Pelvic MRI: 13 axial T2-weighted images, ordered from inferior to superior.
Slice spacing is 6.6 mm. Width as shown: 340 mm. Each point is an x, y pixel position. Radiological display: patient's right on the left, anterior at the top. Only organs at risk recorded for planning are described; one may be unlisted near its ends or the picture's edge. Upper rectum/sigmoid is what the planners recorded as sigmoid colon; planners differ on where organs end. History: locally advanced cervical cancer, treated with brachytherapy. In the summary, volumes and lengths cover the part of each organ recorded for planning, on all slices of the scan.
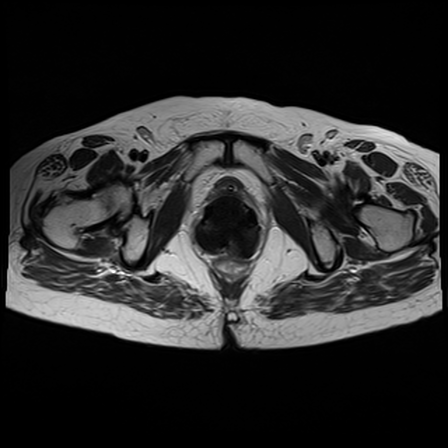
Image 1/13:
The slice passes about 2.5 cm caudal to the center of the femoral heads. Points: rectum (230, 268).
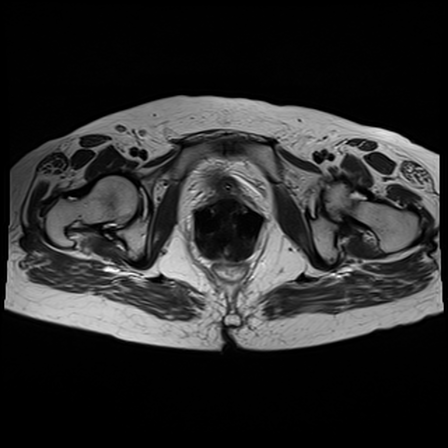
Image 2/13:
The slice passes about 2 cm caudal to the center of the femoral heads. Points: rectum (228, 273).
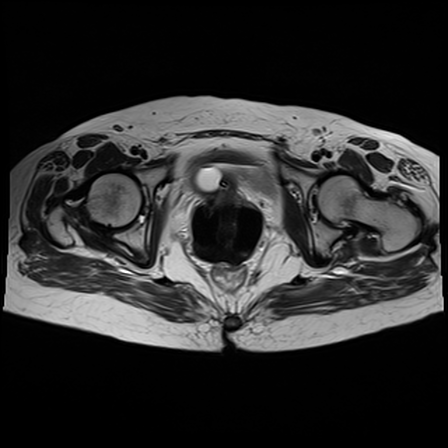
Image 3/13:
Level: about 1.5 cm caudal to the center of the femoral heads. Points: urinary bladder (209, 172), rectum (228, 280).
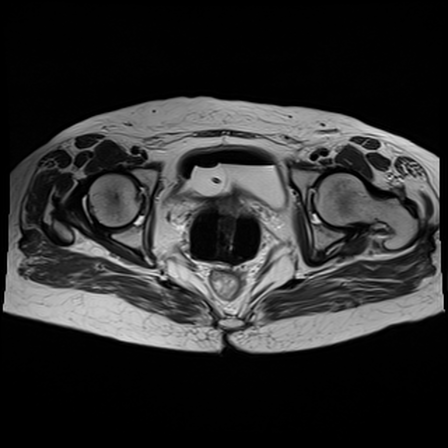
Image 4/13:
Level: about 0.5 cm below the center of the femoral heads. Points: urinary bladder (216, 170), rectum (226, 283), right femoral head (112, 200). The urinary bladder is 97 x 49 mm in width and depth on this image.
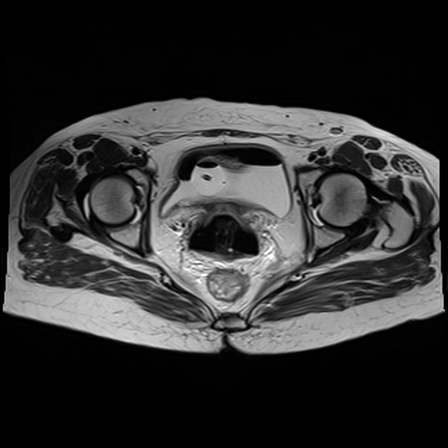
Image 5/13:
The slice passes near the center of the femoral heads. Points: urinary bladder (255, 175), rectum (224, 284), right femoral head (111, 200), left femoral head (342, 198). The urinary bladder measures 102 x 57 mm (width x depth).
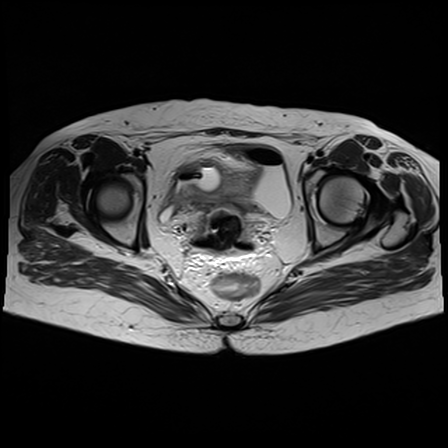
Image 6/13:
Level: about 0.5 cm cranial to the center of the femoral heads. Points: urinary bladder (203, 185), rectum (226, 286), right femoral head (115, 200), left femoral head (340, 198).
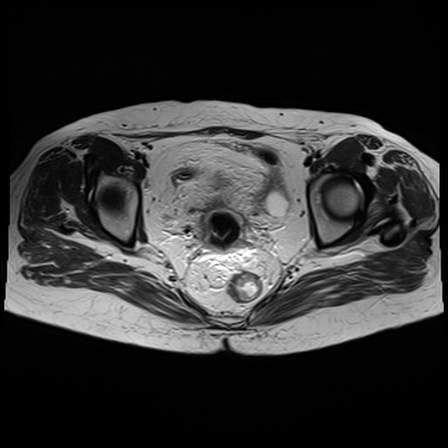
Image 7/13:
This image is taken about 1.5 cm cranial to the center of the femoral heads. Points: urinary bladder (part 1) (186, 171), urinary bladder (part 2) (273, 199), rectum (244, 287), left femoral head (342, 199). The urinary bladder appears as two separate parts on this slice.
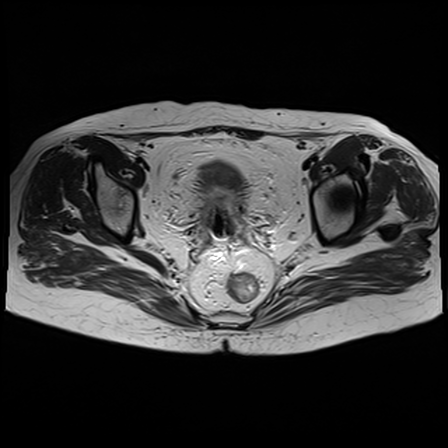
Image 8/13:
Level: about 2 cm cranial to the center of the femoral heads. Points: urinary bladder (178, 174), rectum (241, 286). The rectum is 23 x 22 mm in width and depth here.
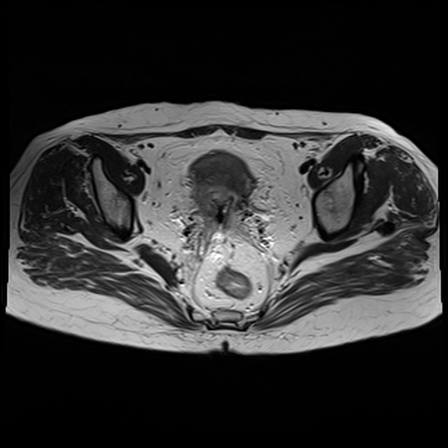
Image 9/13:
The slice passes about 2.5 cm cranial to the center of the femoral heads. Points: rectum (234, 282).
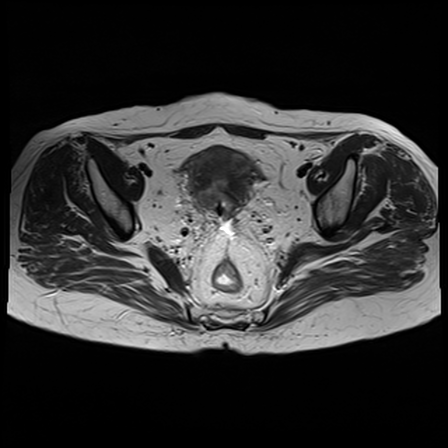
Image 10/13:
This image is taken about 3.5 cm cranial to the center of the femoral heads. Points: rectum (226, 277). The rectum is 22 x 28 mm in width and depth here.
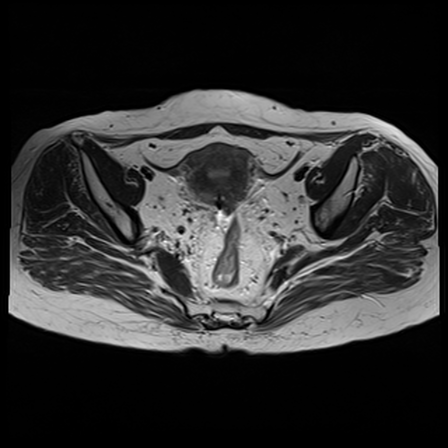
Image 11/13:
Level: about 4 cm cranial to the center of the femoral heads. Points: upper rectum/sigmoid (227, 268).
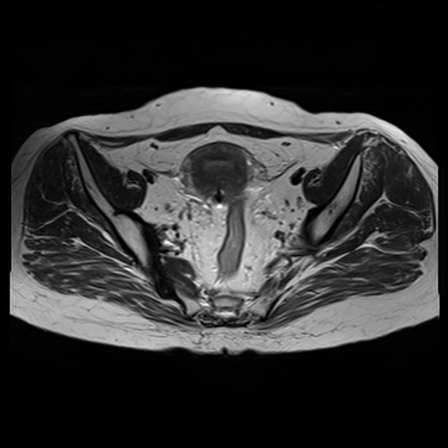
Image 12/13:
This image is taken about 4.5 cm cranial to the center of the femoral heads. Points: upper rectum/sigmoid (231, 247).
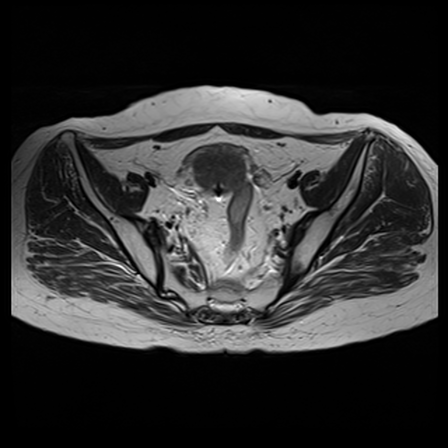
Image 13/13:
Level: about 5.5 cm above the center of the femoral heads. Points: upper rectum/sigmoid (237, 207). The upper rectum/sigmoid is seen to the patient's left of the midline.
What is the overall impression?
The urinary bladder takes up about 99 mL and is 4.0 cm tall as recorded. The recorded part of the rectum is 6.9 cm tall, about 31 mL. Upper rectum/sigmoid, recorded part: about 12 mL over 1.6 cm in height. The rectum is deepest on image 10 (28 mm front to back). The femoral heads are widest near image 5.